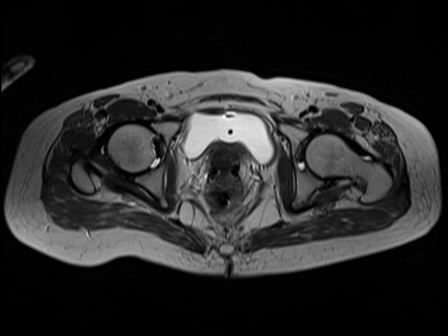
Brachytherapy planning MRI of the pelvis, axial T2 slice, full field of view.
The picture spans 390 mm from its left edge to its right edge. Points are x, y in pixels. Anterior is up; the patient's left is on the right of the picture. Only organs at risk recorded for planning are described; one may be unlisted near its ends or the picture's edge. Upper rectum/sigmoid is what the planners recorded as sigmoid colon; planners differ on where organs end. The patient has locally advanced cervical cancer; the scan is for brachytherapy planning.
This image is taken about 0.5 cm below the center of the femoral heads. This slice includes the bladder, the rectum and the right femoral head. The bladder is 8.3 x 5.1 cm in width and depth on this image. The rectum is 2.8 x 1.7 cm in width and depth here. The bladder and the rectum lie 42 mm apart at their closest.
The bladder lies at (209, 123).
Rectum: (223, 217).
Right femoral head: (133, 149).